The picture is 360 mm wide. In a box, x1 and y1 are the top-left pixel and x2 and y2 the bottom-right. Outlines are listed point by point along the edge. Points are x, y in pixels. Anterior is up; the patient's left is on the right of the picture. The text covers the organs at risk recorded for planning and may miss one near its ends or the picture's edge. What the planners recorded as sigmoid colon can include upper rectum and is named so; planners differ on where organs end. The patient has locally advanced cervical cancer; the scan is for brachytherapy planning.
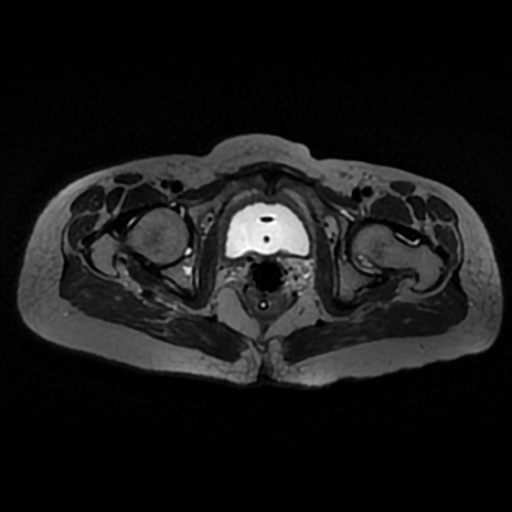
Pelvic MRI for brachytherapy planning, axial T2 slice, full field of view.
This image is taken about 1 cm below the center of the femoral heads. The bladder is 6.4 x 4.9 cm in width and depth on this image.
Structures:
- Bladder: outline 257,194 278,196 296,208 311,239 309,253 277,251 248,255 234,262 222,259 224,226 229,212 240,200
- Rectum: outline 248,287 251,288 252,292 260,298 275,298 284,295 287,299 283,307 274,317 270,319 261,319 254,314 246,302 244,291